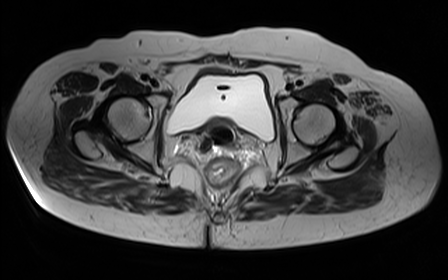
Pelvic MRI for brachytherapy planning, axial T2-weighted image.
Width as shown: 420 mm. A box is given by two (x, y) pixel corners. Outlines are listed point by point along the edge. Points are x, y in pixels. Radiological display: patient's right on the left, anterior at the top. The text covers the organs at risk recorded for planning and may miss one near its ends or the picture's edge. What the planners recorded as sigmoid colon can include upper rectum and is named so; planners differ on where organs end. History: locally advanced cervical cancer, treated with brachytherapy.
The slice passes near the widest part of the femoral heads. Organs at risk on this slice: the bladder, the rectum and both femoral heads. The bladder is 10.4 x 7.2 cm in width and depth on this image. The rectum measures 3.3 x 2.9 cm (width x depth).
On this image:
- Bladder: box (167, 66)-(276, 142)
- Rectum: box (206, 157)-(240, 187)
- Right femoral head: box (108, 98)-(149, 140)
- Left femoral head: box (295, 104)-(332, 143)